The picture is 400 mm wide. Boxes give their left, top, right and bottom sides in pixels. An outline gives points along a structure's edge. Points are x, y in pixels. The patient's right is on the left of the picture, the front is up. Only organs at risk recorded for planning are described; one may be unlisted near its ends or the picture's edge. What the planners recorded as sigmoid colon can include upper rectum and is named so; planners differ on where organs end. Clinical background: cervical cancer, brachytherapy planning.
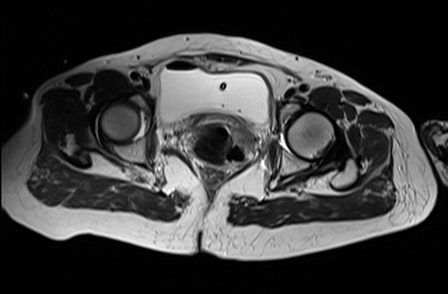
Pelvic MRI for brachytherapy planning, axial T2 slice.
Level: near the widest part of the femoral heads. Organs at risk on this slice: the urinary bladder, the rectum and both femoral heads. The urinary bladder measures 100 x 56 mm (width x depth). The rectum is 24 x 16 mm in width and depth here. In this plane the right femoral head is 40 mm across and the left 45 mm.
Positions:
- Urinary bladder: box left=160, top=60, right=271, bottom=122
- Rectum: box left=197, top=167, right=223, bottom=184
- Right femoral head: box left=101, top=99, right=139, bottom=140
- Left femoral head: box left=288, top=111, right=334, bottom=156